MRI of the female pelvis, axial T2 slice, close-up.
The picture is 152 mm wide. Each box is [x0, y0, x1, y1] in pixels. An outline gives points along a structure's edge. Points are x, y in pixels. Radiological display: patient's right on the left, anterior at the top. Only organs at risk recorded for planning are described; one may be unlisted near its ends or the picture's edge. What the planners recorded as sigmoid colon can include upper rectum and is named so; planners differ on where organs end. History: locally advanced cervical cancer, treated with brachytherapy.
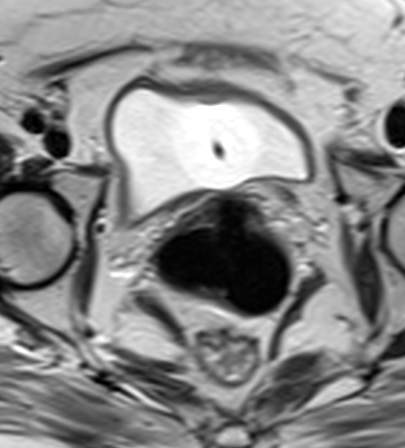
The urinary bladder measures 79 x 55 mm (width x depth). The rectum measures 23 x 19 mm (width x depth). The urinary bladder and the rectum lie 49 mm apart at their closest.
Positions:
- Urinary bladder: outline 146,79 239,85 260,94 297,123 312,149 312,172 257,178 225,193 193,193 140,222 126,219 120,155 109,140 109,109 117,88
- Rectum: outline 207,335 216,338 219,335 239,335 254,341 257,361 251,373 239,382 228,382 216,376 199,347 202,338